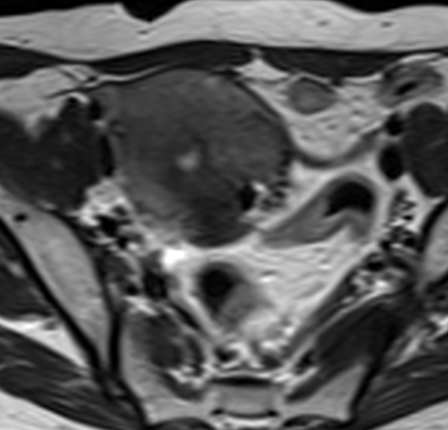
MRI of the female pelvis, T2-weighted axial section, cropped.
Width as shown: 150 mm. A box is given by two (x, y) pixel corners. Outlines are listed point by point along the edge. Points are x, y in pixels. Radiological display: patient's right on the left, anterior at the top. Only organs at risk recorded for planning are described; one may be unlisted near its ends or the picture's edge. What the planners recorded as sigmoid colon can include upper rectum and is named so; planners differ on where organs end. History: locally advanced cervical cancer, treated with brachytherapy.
This slice includes the upper rectum/sigmoid colon. The upper rectum/sigmoid colon appears as two separate parts on this slice.
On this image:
- Upper rectum/sigmoid colon (part 1): outline (202, 264) (236, 264) (242, 270) (242, 276) (267, 295) (267, 307) (239, 325) (223, 329) (211, 316) (196, 288) (196, 276)
- Upper rectum/sigmoid colon (part 2): outline (338, 174) (363, 174) (372, 183) (378, 196) (375, 227) (366, 236) (350, 236) (344, 230) (338, 230) (322, 239) (276, 242) (273, 230) (285, 223) (325, 180)